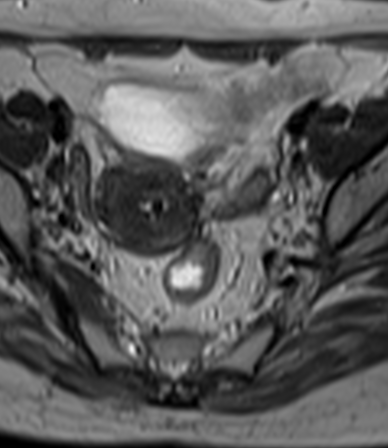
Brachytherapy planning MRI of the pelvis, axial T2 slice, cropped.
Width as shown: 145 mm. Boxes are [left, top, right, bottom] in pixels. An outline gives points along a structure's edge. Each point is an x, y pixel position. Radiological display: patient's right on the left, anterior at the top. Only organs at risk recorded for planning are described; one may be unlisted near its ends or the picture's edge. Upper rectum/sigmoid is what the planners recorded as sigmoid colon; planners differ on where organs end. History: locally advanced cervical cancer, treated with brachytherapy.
Organs at risk on this slice: the bladder and the rectum.
On this image:
- Bladder: outline 112,82 154,82 170,89 187,109 190,128 203,138 203,144 187,157 154,157 115,141 96,122 96,96
- Rectum: outline 196,242 216,252 216,288 196,301 177,301 167,291 167,268